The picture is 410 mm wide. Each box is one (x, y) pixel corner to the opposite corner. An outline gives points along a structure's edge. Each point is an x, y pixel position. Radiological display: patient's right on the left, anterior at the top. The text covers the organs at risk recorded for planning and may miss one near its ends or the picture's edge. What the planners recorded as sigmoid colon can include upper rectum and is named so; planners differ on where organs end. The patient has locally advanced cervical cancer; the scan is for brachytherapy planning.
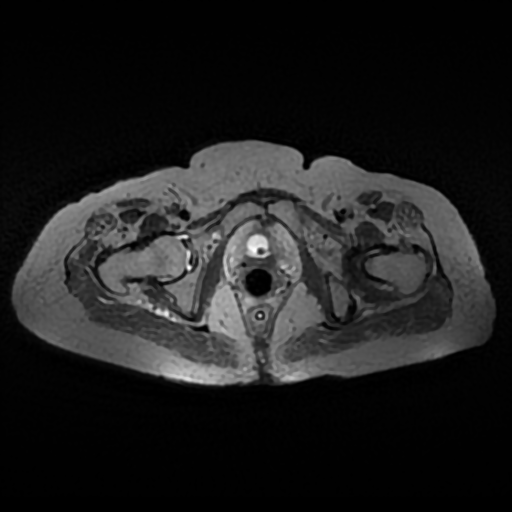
Brachytherapy planning MRI of the pelvis, axial T2 slice, full field of view.
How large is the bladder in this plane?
The bladder is 30 x 26 mm in width and depth on this image.
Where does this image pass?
This image is taken about 1.5 cm below the center of the femoral heads.
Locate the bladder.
Outline 258,228 268,232 270,235 273,247 271,256 266,259 244,258 240,256 237,252 239,242 248,232.
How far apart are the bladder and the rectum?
A gap of 37 mm separates the bladder from the rectum on this image.
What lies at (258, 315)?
Rectum.